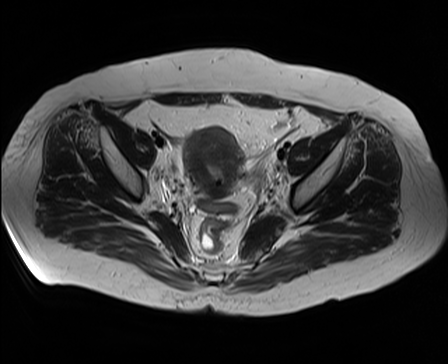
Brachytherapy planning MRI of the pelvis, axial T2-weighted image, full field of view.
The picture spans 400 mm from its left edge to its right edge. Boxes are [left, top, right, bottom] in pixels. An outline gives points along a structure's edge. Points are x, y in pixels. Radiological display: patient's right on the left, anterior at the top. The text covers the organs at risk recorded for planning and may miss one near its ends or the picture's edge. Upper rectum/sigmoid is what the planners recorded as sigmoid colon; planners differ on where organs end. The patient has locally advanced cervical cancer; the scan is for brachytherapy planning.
Level: about 5 cm above the center of the femoral heads. The upper rectum/sigmoid appears as two separate parts on this slice.
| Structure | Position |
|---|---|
| upper rectum/sigmoid (part 1) | outline 199,199 205,202 234,202 238,209 234,213 210,214 205,213 196,203 |
| upper rectum/sigmoid (part 2) | outline 206,217 223,219 227,223 219,235 223,247 216,252 207,252 202,247 200,226 |